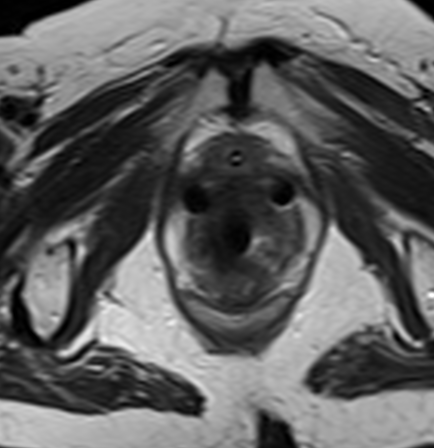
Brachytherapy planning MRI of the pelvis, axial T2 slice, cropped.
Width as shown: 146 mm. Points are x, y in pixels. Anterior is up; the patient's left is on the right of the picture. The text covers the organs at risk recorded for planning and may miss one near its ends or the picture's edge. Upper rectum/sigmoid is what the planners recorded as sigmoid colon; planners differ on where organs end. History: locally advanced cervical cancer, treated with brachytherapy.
Organs at risk on this slice: the rectum. The rectum is 35 x 14 mm in width and depth here.
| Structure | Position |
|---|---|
| rectum | (225, 321) |